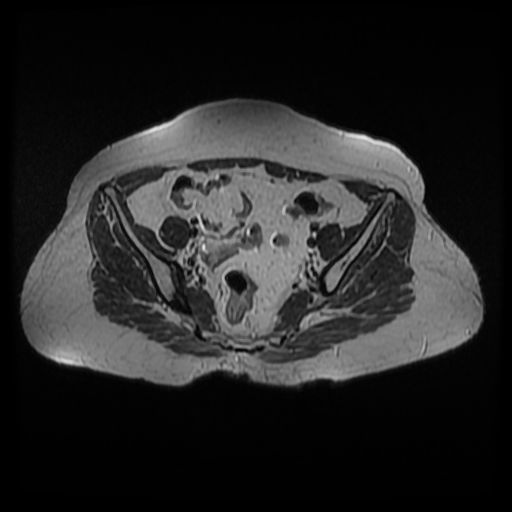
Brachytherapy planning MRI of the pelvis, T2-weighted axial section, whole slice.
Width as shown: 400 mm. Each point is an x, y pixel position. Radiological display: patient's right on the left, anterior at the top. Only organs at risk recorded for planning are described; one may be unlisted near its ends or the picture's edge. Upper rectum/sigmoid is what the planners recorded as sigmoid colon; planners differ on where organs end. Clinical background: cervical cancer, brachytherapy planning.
This image is taken about 5.5 cm cranial to the center of the femoral heads. Organs at risk on this image: the upper rectum/sigmoid. The upper rectum/sigmoid is seen to the patient's right of the midline.
The upper rectum/sigmoid is seen at (242, 287).